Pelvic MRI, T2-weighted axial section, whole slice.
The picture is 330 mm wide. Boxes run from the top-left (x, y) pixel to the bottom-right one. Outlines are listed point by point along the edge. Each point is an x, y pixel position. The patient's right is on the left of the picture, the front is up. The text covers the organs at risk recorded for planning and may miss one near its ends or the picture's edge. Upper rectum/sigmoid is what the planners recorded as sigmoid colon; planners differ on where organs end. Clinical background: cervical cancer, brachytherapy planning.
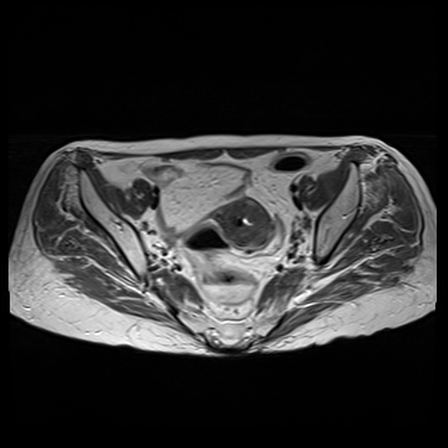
Level: about 5 cm cranial to the center of the femoral heads. The upper rectum/sigmoid colon is seen across the midline.
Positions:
- Upper rectum/sigmoid colon: outline 202,221 212,223 221,231 233,256 256,277 255,290 247,301 219,304 202,290 184,254 186,233